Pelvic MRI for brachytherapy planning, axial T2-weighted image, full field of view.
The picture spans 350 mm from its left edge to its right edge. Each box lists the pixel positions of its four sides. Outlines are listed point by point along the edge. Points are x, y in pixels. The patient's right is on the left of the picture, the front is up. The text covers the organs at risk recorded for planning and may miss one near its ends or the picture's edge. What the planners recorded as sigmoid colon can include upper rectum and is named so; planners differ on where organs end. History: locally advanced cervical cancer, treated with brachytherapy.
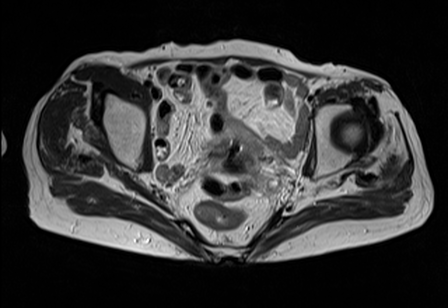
The slice passes about 2 cm above the center of the femoral heads. This slice includes the urinary bladder and the rectum.
The urinary bladder lies at box left=206, top=99, right=212, bottom=105.
The rectum occupies outline (200, 200) (214, 202) (220, 206) (235, 212) (247, 212) (248, 213) (248, 221) (240, 224) (234, 228) (212, 227) (203, 223) (195, 216) (195, 206).